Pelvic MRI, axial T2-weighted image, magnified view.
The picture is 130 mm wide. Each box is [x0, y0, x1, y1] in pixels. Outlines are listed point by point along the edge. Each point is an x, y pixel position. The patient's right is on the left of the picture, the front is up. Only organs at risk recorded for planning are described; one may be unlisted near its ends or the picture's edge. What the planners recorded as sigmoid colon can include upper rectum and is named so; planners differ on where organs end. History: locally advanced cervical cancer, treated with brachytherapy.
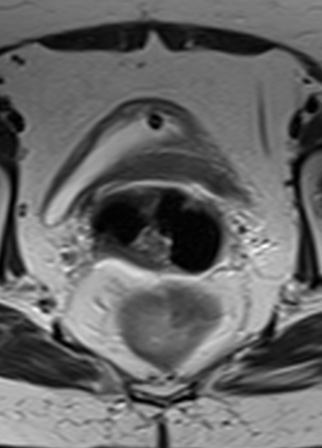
The urinary bladder measures 85 x 52 mm (width x depth).
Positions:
- Urinary bladder: outline 125,98 164,98 188,109 235,169 248,196 235,201 190,180 114,175 88,185 72,201 67,214 56,225 48,225 40,217 40,206 53,175 93,127
- Rectum: outline 172,285 193,285 214,293 222,304 222,312 185,359 161,362 146,356 132,343 125,327 125,312 135,298